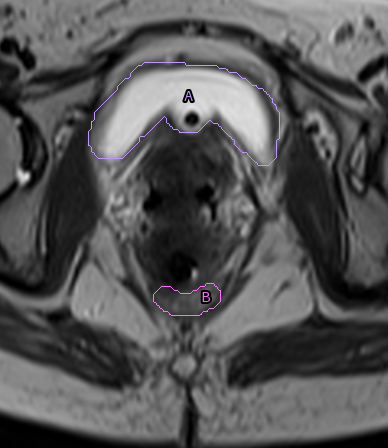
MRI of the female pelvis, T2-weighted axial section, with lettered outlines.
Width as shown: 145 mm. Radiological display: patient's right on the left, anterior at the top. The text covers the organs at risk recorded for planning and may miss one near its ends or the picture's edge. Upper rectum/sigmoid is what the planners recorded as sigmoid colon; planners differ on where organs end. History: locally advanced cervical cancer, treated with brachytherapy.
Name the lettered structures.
A: bladder
B: rectum
The bladder is 7.2 x 3.9 cm in width and depth on this image. The rectum is 2.6 x 1.2 cm in width and depth here. The bladder and the rectum lie 48 mm apart at their closest.